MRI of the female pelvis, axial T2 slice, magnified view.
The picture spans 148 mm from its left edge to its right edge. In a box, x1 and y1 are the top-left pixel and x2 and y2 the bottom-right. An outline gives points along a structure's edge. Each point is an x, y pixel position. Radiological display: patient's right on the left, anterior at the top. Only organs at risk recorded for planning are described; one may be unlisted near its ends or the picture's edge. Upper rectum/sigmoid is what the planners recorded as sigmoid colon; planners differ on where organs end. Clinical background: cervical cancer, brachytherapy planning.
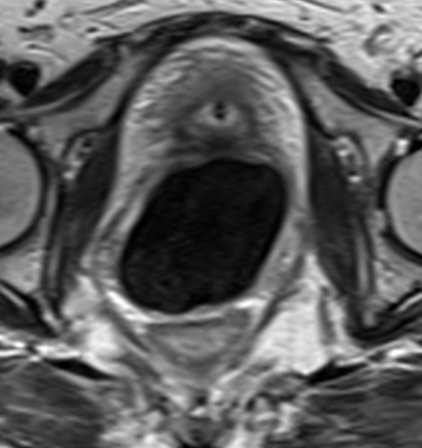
Organs at risk on this slice: the urinary bladder and the rectum. The urinary bladder is 44 x 34 mm in width and depth on this image. The rectum is 36 x 19 mm in width and depth here. A gap of 56 mm separates the urinary bladder from the rectum on this image.
[{"name": "urinary bladder", "at": "box x1=153 y1=56 x2=278 y2=152"}, {"name": "rectum", "at": "box x1=147 y1=308 x2=249 y2=360"}]